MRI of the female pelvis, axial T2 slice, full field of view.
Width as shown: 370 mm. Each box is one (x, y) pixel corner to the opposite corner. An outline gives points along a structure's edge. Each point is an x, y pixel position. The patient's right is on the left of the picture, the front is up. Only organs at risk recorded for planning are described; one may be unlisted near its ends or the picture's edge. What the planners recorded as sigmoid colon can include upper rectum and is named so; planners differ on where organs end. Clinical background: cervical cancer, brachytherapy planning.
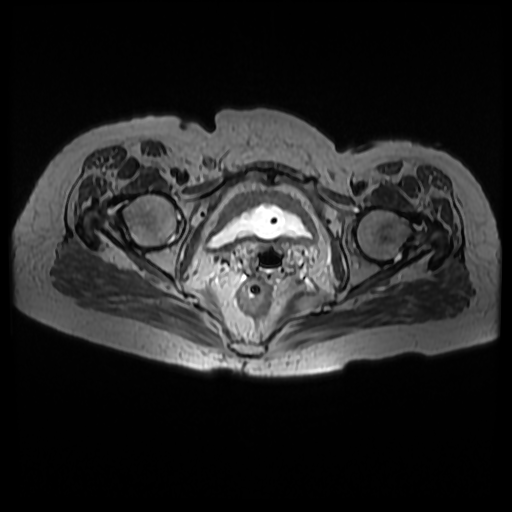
The slice passes near the widest part of the femoral heads. This slice includes the urinary bladder, the rectum and both femoral heads. The urinary bladder measures 82 x 45 mm (width x depth). The rectum measures 29 x 29 mm (width x depth).
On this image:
- Urinary bladder: outline 268,190 281,191 298,199 316,224 317,239 313,245 305,246 284,238 254,238 219,250 207,249 205,240 216,225 223,205 231,197
- Rectum: outline 252,276 260,277 268,285 274,286 275,292 268,310 260,314 246,315 241,313 237,306 236,292
- Right femoral head: outline 149,194 168,201 177,219 173,234 159,245 142,245 132,241 122,225 122,212 126,205 138,196
- Left femoral head: outline 376,210 401,216 409,222 411,227 411,235 408,240 388,259 376,259 367,256 357,242 359,220 365,214